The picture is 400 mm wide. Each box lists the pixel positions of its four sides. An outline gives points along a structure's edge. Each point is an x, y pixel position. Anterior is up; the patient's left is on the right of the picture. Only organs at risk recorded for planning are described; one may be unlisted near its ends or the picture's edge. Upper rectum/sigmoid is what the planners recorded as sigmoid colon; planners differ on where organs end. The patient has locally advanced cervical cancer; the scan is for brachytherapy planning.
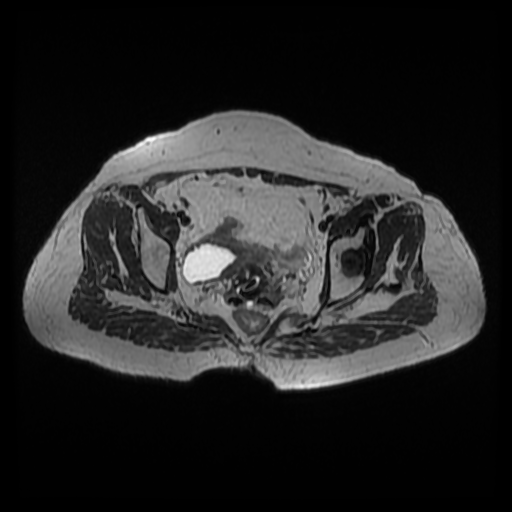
MRI of the female pelvis, axial T2 slice.
Level: about 2 cm above the center of the femoral heads. Organs at risk on this slice: the urinary bladder and the rectum. The urinary bladder measures 10.2 x 5.3 cm (width x depth). The rectum measures 2.8 x 2.0 cm (width x depth).
The urinary bladder is seen at outline (226, 216) (238, 223) (233, 231) (236, 240) (288, 252) (292, 245) (297, 244) (310, 252) (310, 262) (305, 267) (293, 268) (282, 260) (246, 261) (215, 281) (184, 281) (182, 265) (188, 246) (194, 240) (213, 233).
The rectum occupies box left=233, top=308, right=268, bottom=333.